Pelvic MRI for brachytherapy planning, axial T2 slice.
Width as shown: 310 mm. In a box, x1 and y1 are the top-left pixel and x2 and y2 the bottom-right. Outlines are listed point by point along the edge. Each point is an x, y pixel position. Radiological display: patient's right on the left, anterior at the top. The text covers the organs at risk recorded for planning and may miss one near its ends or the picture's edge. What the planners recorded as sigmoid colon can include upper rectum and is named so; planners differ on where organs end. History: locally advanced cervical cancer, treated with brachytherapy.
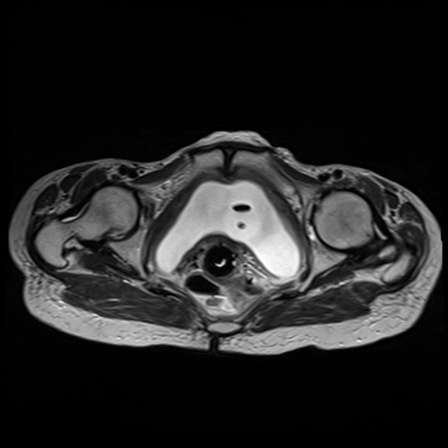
This image is taken about 1 cm caudal to the center of the femoral heads. The bladder measures 103 x 69 mm (width x depth). The rectum measures 53 x 31 mm (width x depth). A gap of 10 mm separates the bladder from the rectum on this image.
Bladder: box x1=154 y1=179 x2=301 y2=278.
Rectum: box x1=183 y1=272 x2=259 y2=315.
The left femoral head lies at box x1=315 y1=190 x2=373 y2=250.